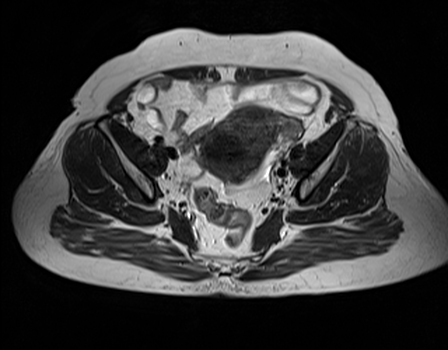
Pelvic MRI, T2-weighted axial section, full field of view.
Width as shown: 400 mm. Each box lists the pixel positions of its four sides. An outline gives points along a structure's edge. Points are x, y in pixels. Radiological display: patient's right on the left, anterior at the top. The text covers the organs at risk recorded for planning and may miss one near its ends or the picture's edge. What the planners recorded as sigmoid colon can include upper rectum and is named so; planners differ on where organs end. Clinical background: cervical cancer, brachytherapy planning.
Level: about 4.5 cm cranial to the center of the femoral heads. Organs at risk on this image: the upper rectum/sigmoid colon. The upper rectum/sigmoid colon is seen across the midline.
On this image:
- Upper rectum/sigmoid colon: outline (199, 185) (212, 189) (216, 193) (217, 202) (228, 203) (235, 209) (245, 209) (251, 213) (249, 227) (235, 245) (226, 242) (226, 237) (233, 226) (212, 224) (198, 209) (193, 202) (193, 191)